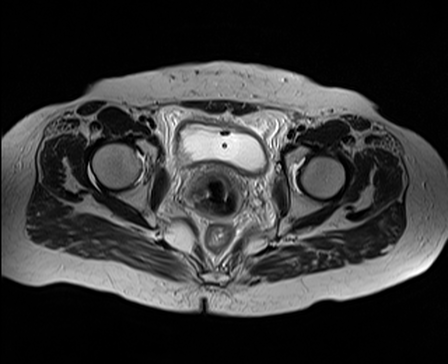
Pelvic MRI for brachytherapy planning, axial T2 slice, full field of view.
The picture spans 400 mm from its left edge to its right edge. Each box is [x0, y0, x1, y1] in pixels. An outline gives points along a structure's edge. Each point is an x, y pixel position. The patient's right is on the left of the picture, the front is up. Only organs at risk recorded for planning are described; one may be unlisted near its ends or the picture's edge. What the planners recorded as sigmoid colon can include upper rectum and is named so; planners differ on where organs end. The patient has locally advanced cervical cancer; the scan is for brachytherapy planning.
This image is taken about 1 cm above the center of the femoral heads. This slice includes the urinary bladder, the rectum and both femoral heads. The urinary bladder and the rectum lie 48 mm apart at their closest.
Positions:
- Urinary bladder: outline 189,118 212,119 249,129 268,153 265,171 259,175 252,175 233,165 212,161 191,163 179,167 177,164 175,136 178,126
- Rectum: outline 212,223 227,224 235,228 234,237 217,254 213,254 206,247 206,233
- Right femoral head: outline 108,143 122,143 130,146 136,151 139,158 137,174 123,186 109,186 102,184 93,170 94,154
- Left femoral head: outline 317,156 329,157 342,165 342,182 331,195 311,193 303,185 303,174